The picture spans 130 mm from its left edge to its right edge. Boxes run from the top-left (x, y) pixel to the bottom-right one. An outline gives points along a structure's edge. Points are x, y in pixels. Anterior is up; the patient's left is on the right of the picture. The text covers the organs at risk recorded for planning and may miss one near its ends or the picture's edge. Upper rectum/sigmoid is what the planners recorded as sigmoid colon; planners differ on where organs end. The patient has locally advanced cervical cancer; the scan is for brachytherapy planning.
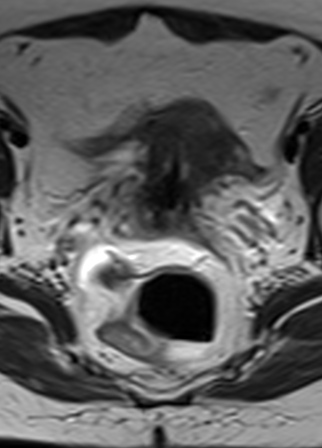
Pelvic MRI, T2-weighted axial section, magnified view.
The upper rectum/sigmoid colon lies across the midline.
The upper rectum/sigmoid colon is seen at box (90, 255) to (231, 365).